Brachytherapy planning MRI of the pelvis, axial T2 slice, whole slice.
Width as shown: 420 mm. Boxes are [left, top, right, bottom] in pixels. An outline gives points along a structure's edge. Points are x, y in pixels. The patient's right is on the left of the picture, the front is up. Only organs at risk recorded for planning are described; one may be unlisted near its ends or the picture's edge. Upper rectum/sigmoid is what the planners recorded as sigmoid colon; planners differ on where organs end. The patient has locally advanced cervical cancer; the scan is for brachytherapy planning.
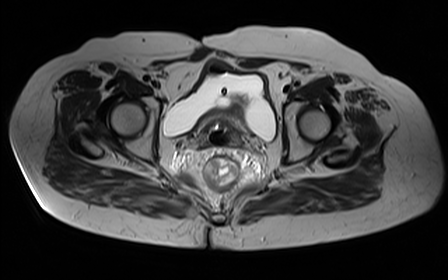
This image is taken about 1 cm above the center of the femoral heads. The urinary bladder is 109 x 80 mm in width and depth on this image. The rectum is 34 x 35 mm in width and depth here. The urinary bladder and the rectum lie 33 mm apart at their closest.
[{"name": "urinary bladder", "at": "box [161, 57, 276, 142]"}, {"name": "rectum", "at": "box [203, 154, 238, 191]"}, {"name": "right femoral head", "at": "box [112, 104, 145, 136]"}, {"name": "left femoral head", "at": "box [300, 111, 328, 138]"}]